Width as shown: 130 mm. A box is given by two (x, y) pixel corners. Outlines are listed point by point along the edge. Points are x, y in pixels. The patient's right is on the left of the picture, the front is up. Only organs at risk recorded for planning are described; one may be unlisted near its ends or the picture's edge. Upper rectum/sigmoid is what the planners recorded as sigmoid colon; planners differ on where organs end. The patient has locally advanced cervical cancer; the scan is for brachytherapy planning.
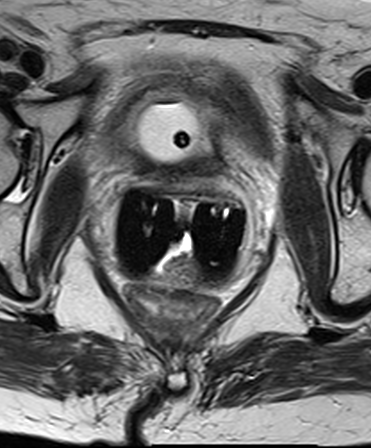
Pelvic MRI, axial T2-weighted image, magnified view.
The urinary bladder measures 61 x 42 mm (width x depth). The rectum measures 33 x 20 mm (width x depth). A gap of 39 mm separates the urinary bladder from the rectum on this image.
Structures:
- Urinary bladder: outline (152, 59) (209, 63) (250, 82) (265, 111) (268, 154) (238, 136) (218, 134) (211, 177) (136, 170) (111, 159) (97, 138) (109, 95) (129, 70)
- Rectum: outline (131, 284) (161, 286) (172, 291) (207, 295) (215, 298) (216, 307) (211, 316) (188, 336) (181, 340) (165, 340) (150, 331) (129, 309) (124, 291)